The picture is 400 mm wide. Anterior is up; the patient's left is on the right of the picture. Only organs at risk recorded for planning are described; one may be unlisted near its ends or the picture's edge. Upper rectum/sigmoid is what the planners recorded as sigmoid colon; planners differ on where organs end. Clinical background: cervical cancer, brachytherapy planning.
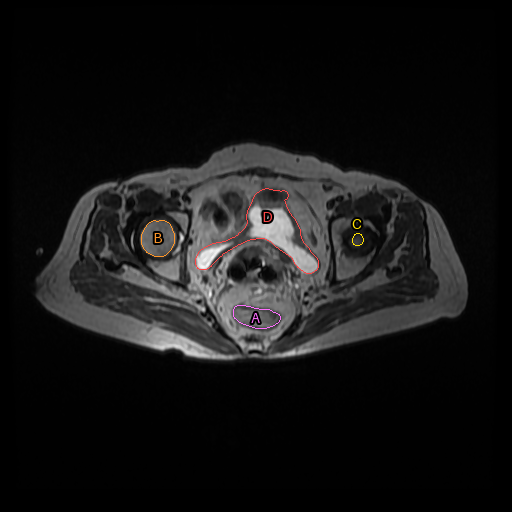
MRI of the female pelvis, axial T2 slice, with lettered outlines.
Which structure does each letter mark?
A: rectum
B: right femoral head
C: left femoral head
D: urinary bladder
Level: about 1.5 cm above the center of the femoral heads.